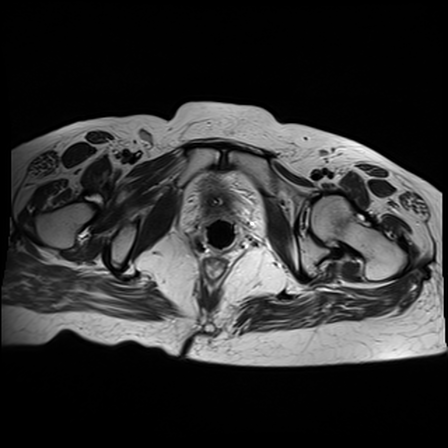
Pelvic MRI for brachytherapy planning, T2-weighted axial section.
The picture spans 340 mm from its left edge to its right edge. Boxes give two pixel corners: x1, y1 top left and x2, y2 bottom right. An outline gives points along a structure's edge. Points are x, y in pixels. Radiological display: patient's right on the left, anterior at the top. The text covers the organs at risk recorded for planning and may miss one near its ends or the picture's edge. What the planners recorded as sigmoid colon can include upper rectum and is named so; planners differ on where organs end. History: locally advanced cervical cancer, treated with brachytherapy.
This image is taken about 2.5 cm caudal to the center of the femoral heads. Organs at risk on this image: the rectum. The rectum is 19 x 18 mm in width and depth here.
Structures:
- Rectum: box x1=203 y1=258 x2=227 y2=280